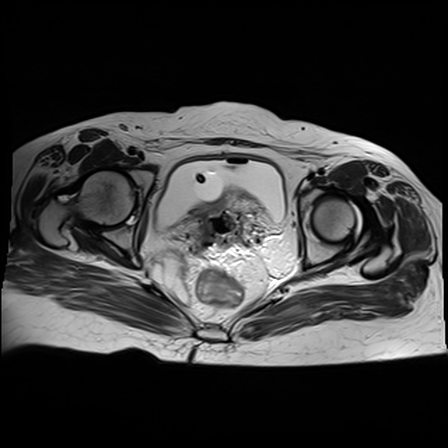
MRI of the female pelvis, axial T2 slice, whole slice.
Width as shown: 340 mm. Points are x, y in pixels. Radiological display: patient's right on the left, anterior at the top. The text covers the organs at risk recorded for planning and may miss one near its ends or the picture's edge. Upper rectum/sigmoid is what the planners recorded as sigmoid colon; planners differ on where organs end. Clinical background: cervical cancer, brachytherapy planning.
The slice passes near the center of the femoral heads. The bladder measures 102 x 58 mm (width x depth). The rectum measures 36 x 31 mm (width x depth).
[{"name": "bladder", "at": "(196, 179)"}, {"name": "rectum", "at": "(216, 287)"}, {"name": "left femoral head", "at": "(335, 220)"}]